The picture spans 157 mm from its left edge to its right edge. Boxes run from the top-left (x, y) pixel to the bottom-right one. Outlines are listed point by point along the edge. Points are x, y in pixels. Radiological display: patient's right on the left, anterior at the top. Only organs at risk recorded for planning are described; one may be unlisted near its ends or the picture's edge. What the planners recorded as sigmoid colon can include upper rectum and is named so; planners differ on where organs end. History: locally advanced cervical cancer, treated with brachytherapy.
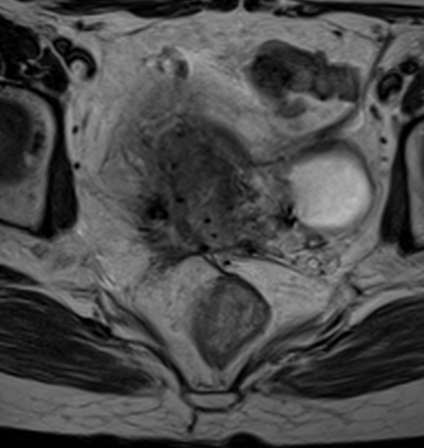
MRI of the female pelvis, axial T2 slice, magnified view.
The bladder measures 3.4 x 3.2 cm (width x depth).
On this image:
- Bladder: outline 323,146 352,149 365,157 372,171 367,208 356,222 336,230 301,226 288,215 281,202 281,173 286,164
- Rectum: outline 222,275 257,286 270,301 270,323 252,347 226,363 210,363 197,345 195,314 204,292